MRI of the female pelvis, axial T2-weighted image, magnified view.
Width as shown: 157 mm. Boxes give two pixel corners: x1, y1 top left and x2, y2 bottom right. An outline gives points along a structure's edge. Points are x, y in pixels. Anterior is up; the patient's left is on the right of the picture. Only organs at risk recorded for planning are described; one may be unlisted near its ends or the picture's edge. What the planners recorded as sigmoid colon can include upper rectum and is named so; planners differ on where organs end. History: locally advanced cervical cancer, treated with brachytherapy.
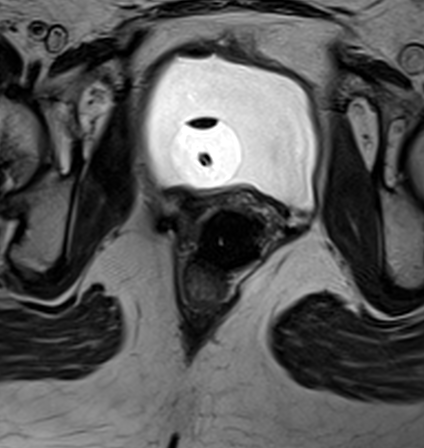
The bladder measures 67 x 65 mm (width x depth).
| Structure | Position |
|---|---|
| bladder | box x1=137 y1=38 x2=317 y2=211 |